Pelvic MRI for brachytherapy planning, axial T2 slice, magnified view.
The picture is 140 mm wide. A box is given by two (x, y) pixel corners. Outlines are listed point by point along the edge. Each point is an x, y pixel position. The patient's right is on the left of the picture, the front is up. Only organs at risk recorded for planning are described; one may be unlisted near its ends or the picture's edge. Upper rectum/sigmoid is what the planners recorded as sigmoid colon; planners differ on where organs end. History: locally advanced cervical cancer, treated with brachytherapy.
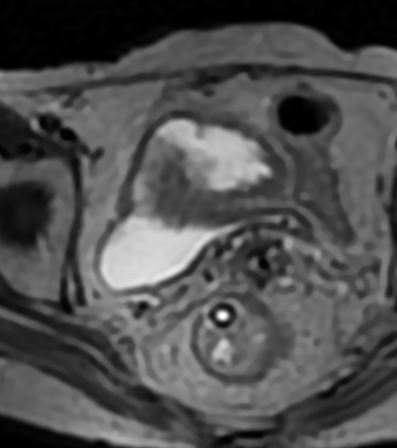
Organs at risk on this slice: the urinary bladder and the rectum. The urinary bladder measures 80 x 64 mm (width x depth). The rectum is 36 x 32 mm in width and depth here. The urinary bladder and the rectum lie 15 mm apart at their closest.
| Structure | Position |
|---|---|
| urinary bladder | outline (183, 112) (248, 127) (286, 173) (282, 192) (236, 194) (227, 208) (290, 206) (313, 225) (318, 240) (307, 246) (290, 232) (244, 223) (175, 278) (112, 290) (93, 267) (95, 244) (145, 133) |
| rectum | outline (227, 295) (250, 295) (259, 299) (269, 309) (276, 324) (292, 341) (282, 360) (250, 383) (219, 381) (194, 353) (194, 328) (198, 320) |